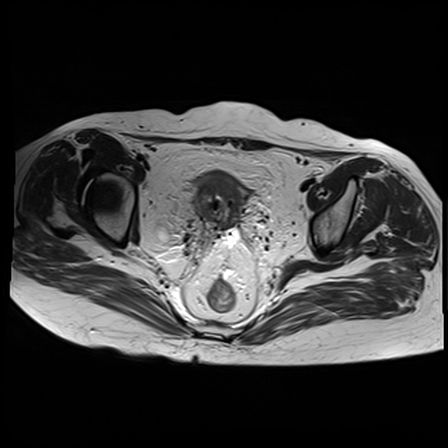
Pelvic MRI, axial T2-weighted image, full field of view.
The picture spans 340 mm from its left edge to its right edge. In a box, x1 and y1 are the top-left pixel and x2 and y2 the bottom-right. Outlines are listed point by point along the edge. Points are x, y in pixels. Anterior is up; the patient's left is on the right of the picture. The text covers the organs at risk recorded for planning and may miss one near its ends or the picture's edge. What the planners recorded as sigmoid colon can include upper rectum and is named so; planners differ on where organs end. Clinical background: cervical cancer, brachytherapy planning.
The slice passes about 2 cm above the center of the femoral heads. The rectum is 22 x 27 mm in width and depth here.
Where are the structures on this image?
The urinary bladder occupies outline 158,226 164,227 170,233 170,238 165,242 163,242 157,237 156,228.
The rectum lies at outline 219,279 224,280 233,290 234,294 234,304 227,312 214,310 206,298 214,283.